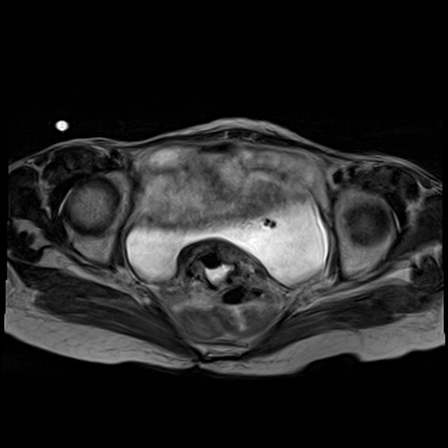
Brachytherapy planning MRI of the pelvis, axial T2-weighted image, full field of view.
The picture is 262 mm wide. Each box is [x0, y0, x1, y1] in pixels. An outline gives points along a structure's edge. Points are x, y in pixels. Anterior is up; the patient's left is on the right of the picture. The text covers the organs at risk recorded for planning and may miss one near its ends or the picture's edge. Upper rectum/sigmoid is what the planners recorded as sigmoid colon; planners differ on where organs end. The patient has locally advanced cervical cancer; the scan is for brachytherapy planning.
This image is taken about 2 cm cranial to the center of the femoral heads. This slice includes the urinary bladder, the upper rectum/sigmoid and the right femoral head. The urinary bladder measures 12.2 x 6.6 cm (width x depth). The upper rectum/sigmoid is seen across the midline. The upper rectum/sigmoid comes within 5 mm of the urinary bladder.
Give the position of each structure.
The urinary bladder occupies box [123, 175, 331, 286].
The upper rectum/sigmoid is seen at box [176, 284, 278, 336].
The right femoral head occupies box [73, 186, 114, 230].